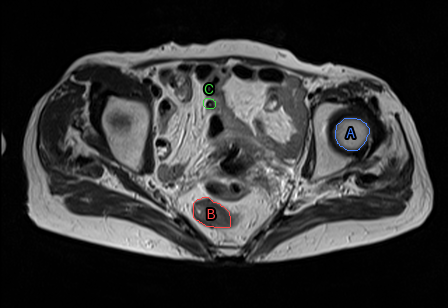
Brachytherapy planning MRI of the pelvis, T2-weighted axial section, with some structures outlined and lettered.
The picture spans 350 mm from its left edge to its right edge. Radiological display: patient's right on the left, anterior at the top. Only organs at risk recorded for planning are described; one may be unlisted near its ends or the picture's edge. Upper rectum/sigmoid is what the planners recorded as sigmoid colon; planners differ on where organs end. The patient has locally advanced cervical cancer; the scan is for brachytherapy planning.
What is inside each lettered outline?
A: left femoral head
B: rectum
C: urinary bladder
This image is taken about 2 cm cranial to the center of the femoral heads. The urinary bladder is 10 x 9 mm in width and depth on this image.